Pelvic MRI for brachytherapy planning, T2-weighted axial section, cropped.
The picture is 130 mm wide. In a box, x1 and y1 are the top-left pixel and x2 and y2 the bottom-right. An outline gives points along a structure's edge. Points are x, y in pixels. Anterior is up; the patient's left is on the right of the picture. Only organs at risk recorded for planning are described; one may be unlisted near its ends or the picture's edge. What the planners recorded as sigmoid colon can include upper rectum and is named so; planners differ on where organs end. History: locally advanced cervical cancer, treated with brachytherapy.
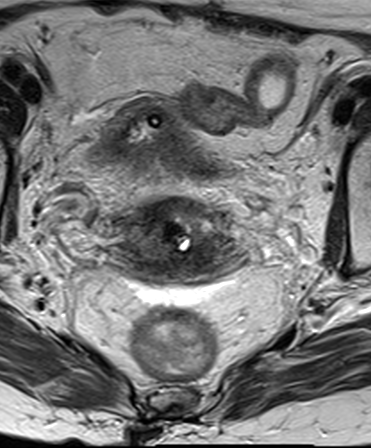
The urinary bladder measures 46 x 29 mm (width x depth). The rectum is 31 x 26 mm in width and depth here. A gap of 46 mm separates the urinary bladder from the rectum on this image.
The urinary bladder lies at box x1=91 y1=96 x2=222 y2=177.
The rectum lies at box x1=130 y1=305 x2=217 y2=379.